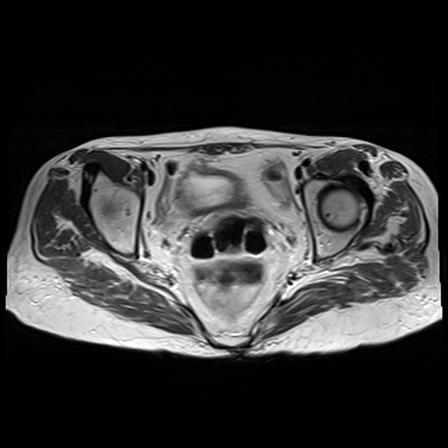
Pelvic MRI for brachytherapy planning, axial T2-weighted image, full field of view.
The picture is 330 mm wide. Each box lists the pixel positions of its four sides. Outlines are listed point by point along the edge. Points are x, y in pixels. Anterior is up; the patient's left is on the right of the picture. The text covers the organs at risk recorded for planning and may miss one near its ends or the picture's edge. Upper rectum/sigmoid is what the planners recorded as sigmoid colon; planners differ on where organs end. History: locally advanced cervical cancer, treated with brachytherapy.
The slice passes about 2 cm above the center of the femoral heads. This slice includes the urinary bladder, the rectum and the left femoral head. The rectum measures 56 x 44 mm (width x depth).
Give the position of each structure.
The urinary bladder is seen at outline (192, 161) (220, 168) (235, 175) (241, 181) (242, 191) (248, 198) (245, 207) (234, 209) (228, 206) (216, 206) (203, 213) (196, 213) (181, 206) (177, 199) (178, 184) (184, 170).
Rectum: outline (234, 256) (261, 258) (266, 265) (266, 272) (258, 296) (240, 312) (226, 315) (206, 305) (196, 290) (192, 273) (199, 262) (216, 262).
The left femoral head is seen at outline (332, 192) (347, 192) (356, 199) (357, 212) (343, 226) (331, 223) (321, 210) (324, 200).